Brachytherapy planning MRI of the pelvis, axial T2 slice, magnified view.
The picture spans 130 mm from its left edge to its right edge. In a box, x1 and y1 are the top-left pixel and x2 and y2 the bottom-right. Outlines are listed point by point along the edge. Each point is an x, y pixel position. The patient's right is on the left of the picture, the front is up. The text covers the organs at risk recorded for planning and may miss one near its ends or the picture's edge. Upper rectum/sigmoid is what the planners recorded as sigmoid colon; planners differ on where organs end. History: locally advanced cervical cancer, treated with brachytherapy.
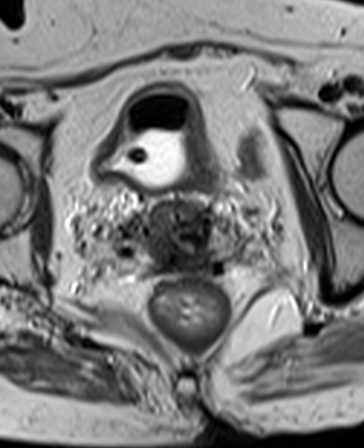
Organs at risk on this slice: the urinary bladder and the rectum. The urinary bladder measures 4.6 x 3.8 cm (width x depth). A gap of 34 mm separates the urinary bladder from the rectum on this image.
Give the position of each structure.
The urinary bladder occupies outline 166,82 186,85 201,99 218,157 215,177 206,186 140,186 96,172 91,163 122,105 140,88.
The rectum occupies outline 166,282 212,282 224,296 224,316 198,351 177,345 154,319 154,293.